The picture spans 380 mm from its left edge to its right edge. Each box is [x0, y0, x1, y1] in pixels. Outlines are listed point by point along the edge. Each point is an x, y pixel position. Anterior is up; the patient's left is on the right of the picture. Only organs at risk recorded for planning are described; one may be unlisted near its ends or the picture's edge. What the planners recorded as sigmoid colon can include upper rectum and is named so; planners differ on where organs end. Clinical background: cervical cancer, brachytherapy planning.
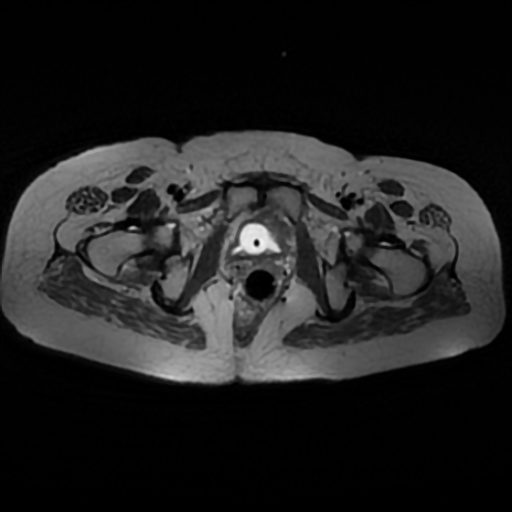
Pelvic MRI for brachytherapy planning, axial T2-weighted image.
This image is taken about 2 cm below the center of the femoral heads. This slice includes the bladder and the rectum. The bladder measures 48 x 39 mm (width x depth). The rectum measures 19 x 26 mm (width x depth).
The bladder occupies box [225, 210, 288, 261].
The rectum lies at box [235, 294, 260, 328].